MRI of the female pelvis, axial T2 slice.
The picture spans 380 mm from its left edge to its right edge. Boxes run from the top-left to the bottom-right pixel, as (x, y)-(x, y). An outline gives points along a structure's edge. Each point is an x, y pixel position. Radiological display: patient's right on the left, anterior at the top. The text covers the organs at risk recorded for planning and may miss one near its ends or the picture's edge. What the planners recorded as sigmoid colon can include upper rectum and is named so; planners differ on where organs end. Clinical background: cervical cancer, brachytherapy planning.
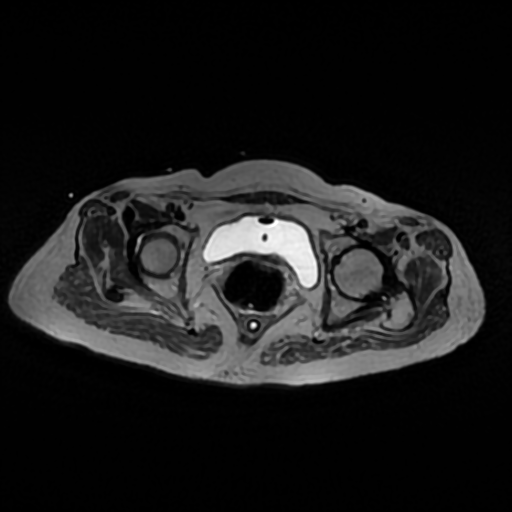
This image is taken near the center of the femoral heads. A gap of 30 mm separates the bladder from the rectum on this image.
Bladder: box (202, 214)-(319, 288).
The rectum is seen at box (239, 314)-(275, 335).
The right femoral head lies at box (141, 238)-(177, 273).
The left femoral head is seen at box (335, 249)-(381, 296).